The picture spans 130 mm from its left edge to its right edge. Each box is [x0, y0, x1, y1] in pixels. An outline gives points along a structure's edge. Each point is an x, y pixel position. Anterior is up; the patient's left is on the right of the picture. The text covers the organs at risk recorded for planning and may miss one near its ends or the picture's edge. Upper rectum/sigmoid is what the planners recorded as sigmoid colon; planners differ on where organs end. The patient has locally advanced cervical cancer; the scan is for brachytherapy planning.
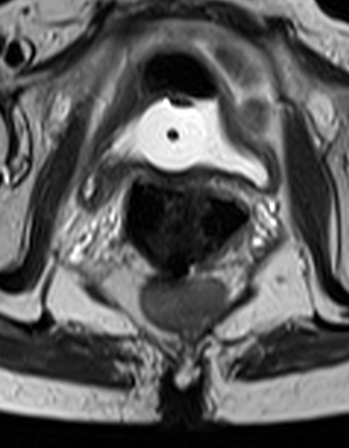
Pelvic MRI, T2-weighted axial section, close-up.
This slice includes the urinary bladder and the rectum.
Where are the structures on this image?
The urinary bladder occupies box [79, 44, 278, 205].
The rectum lies at box [135, 276, 228, 331].